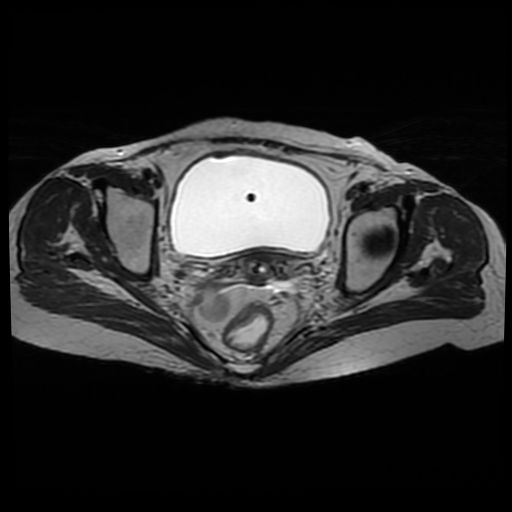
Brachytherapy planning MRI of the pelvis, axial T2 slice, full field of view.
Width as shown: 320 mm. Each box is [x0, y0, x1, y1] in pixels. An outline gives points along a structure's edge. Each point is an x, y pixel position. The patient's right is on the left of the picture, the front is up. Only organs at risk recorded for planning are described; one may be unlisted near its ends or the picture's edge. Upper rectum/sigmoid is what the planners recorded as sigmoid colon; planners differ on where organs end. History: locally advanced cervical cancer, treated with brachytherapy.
The slice passes about 2 cm above the center of the femoral heads. The bladder is 102 x 69 mm in width and depth on this image. The rectum is 32 x 34 mm in width and depth here.
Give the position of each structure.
Bladder: box [168, 149, 330, 258].
The rectum is seen at box [222, 301, 273, 354].